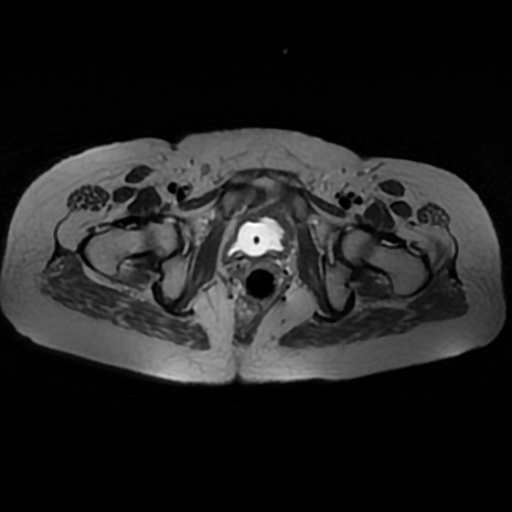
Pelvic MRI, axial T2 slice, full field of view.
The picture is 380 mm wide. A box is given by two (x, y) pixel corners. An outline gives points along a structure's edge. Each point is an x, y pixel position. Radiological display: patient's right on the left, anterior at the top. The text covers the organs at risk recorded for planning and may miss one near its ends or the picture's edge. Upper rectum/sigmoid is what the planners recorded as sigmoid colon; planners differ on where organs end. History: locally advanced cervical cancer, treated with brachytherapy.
This image is taken about 1.5 cm below the center of the femoral heads. This slice includes the urinary bladder and the rectum. The urinary bladder measures 5.3 x 4.7 cm (width x depth). The rectum measures 1.9 x 2.2 cm (width x depth).
The urinary bladder is seen at outline (279, 201) (293, 231) (289, 249) (281, 254) (268, 252) (258, 257) (240, 256) (230, 263) (223, 262) (223, 247) (237, 226) (249, 215).
The rectum occupies outline (240, 298) (246, 299) (252, 304) (257, 304) (260, 307) (257, 314) (243, 326) (238, 325) (236, 322) (236, 303).